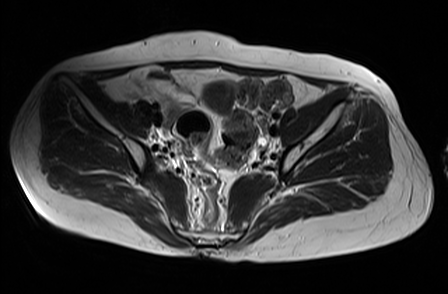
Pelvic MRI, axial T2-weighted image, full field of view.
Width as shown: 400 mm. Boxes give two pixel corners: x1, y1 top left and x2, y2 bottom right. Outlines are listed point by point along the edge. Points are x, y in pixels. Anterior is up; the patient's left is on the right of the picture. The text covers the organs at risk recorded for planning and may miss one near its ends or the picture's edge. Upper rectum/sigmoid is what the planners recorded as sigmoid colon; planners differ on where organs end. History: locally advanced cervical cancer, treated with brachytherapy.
The slice passes about 5.5 cm cranial to the center of the femoral heads. Organs at risk on this image: the upper rectum/sigmoid. The upper rectum/sigmoid is seen to the patient's right of the midline.
Positions:
- Upper rectum/sigmoid: outline 191,111 203,112 210,119 207,147 210,163 217,175 217,219 210,226 203,226 193,217 191,171 184,149 171,132 172,123